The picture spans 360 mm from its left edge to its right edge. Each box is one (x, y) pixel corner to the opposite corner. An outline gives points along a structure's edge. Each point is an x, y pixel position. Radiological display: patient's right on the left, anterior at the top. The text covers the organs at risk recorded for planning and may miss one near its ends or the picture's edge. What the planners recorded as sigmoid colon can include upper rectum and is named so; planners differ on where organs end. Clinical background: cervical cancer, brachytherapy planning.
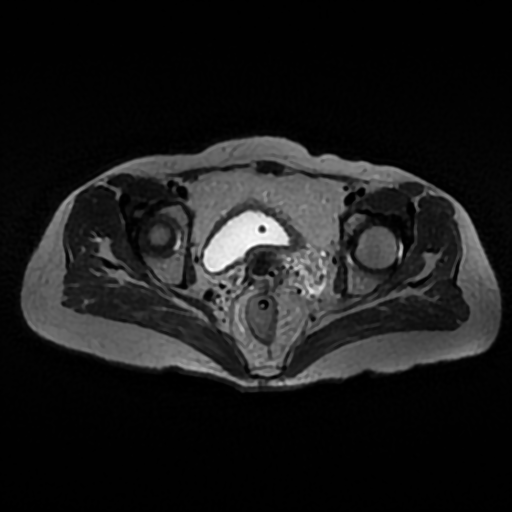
Pelvic MRI for brachytherapy planning, T2-weighted axial section, full field of view.
The slice passes about 1.5 cm above the center of the femoral heads. The rectum measures 2.5 x 3.7 cm (width x depth). A gap of 25 mm separates the bladder from the rectum on this image.
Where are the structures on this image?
The bladder occupies box (201, 199) to (305, 273).
Rectum: box (244, 293) to (278, 344).
The right femoral head lies at box (150, 225) to (171, 247).
The left femoral head occupies box (354, 226) to (394, 269).